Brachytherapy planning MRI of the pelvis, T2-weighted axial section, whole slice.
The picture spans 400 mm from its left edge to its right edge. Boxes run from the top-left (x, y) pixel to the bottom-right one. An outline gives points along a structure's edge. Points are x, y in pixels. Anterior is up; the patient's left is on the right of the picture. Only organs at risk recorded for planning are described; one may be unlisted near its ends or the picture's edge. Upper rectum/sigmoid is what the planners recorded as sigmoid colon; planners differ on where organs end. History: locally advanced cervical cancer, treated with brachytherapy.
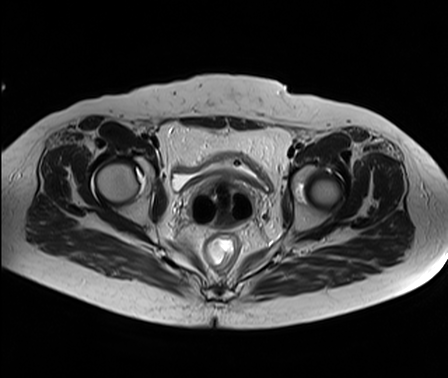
The slice passes about 1.5 cm cranial to the center of the femoral heads. A gap of 47 mm separates the urinary bladder from the rectum on this image.
The urinary bladder is seen at outline 223,150 234,150 248,156 262,168 273,186 265,191 254,182 217,172 195,178 178,192 172,189 170,171 174,165 198,165.
The rectum is seen at box (203, 232) to (240, 273).
Right femoral head: box (97, 162) to (138, 201).
Left femoral head: box (309, 176) to (339, 205).